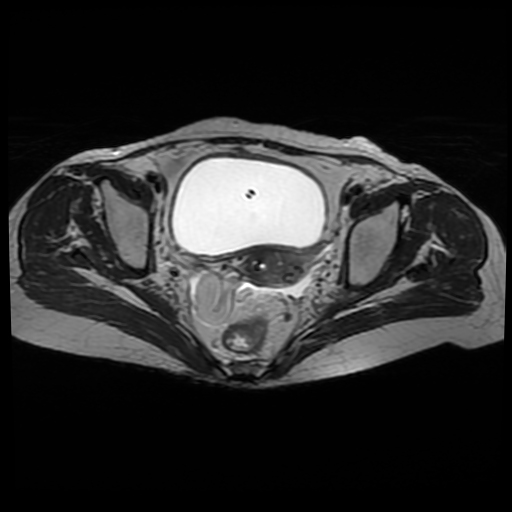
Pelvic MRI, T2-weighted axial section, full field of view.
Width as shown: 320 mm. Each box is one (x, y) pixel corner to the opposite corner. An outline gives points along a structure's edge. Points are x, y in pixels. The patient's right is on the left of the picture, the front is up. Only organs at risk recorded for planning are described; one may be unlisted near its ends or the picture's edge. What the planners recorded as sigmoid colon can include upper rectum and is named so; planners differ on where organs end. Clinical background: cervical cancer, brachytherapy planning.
The slice passes about 2.5 cm cranial to the center of the femoral heads. Organs at risk on this slice: the bladder and the rectum. The rectum is 29 x 24 mm in width and depth here.
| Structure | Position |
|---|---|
| bladder | outline 213,152 256,152 313,174 327,203 326,228 313,245 291,249 280,244 257,244 206,257 179,253 170,240 174,187 186,166 |
| rectum | outline 255,316 267,321 265,335 258,350 252,354 238,354 226,349 222,343 224,330 237,322 250,322 |